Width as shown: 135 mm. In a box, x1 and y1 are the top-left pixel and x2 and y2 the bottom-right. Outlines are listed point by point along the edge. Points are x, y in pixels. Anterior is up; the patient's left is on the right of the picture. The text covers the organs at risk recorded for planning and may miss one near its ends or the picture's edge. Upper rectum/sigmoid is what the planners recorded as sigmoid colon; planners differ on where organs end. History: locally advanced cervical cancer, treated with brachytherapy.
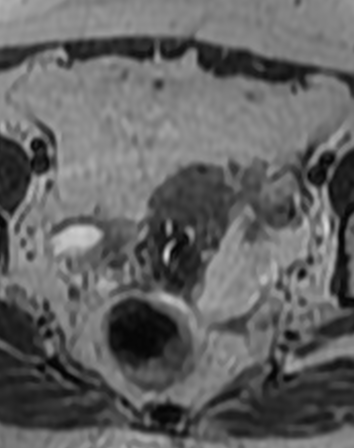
Pelvic MRI, axial T2 slice, close-up.
The rectum is 3.4 x 3.9 cm in width and depth here.
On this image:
- Urinary bladder: outline 72,216 87,216 103,222 107,228 105,243 91,255 54,259 48,253 48,232 56,222
- Rectum: outline 130,292 154,294 183,310 191,323 191,353 183,378 167,392 136,388 122,374 105,345 105,314 117,298